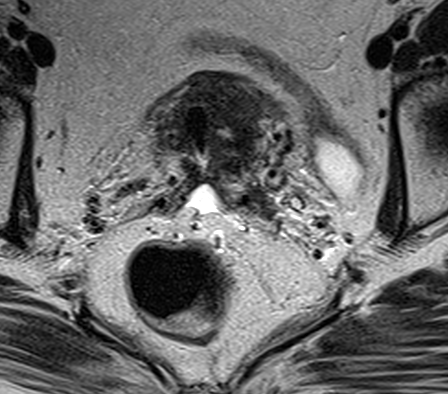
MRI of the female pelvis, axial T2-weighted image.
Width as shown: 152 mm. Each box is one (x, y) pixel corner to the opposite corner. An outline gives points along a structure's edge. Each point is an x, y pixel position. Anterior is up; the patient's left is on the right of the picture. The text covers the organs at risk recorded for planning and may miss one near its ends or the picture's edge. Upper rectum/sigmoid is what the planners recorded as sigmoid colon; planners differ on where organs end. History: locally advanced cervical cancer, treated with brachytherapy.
Organs at risk on this image: the urinary bladder and the rectum.
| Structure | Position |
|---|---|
| urinary bladder | outline 201,32 214,32 271,54 297,72 317,92 322,103 350,135 359,151 363,162 363,199 359,206 339,206 317,181 309,155 306,113 295,96 247,61 221,54 188,52 183,45 184,39 |
| rectum | outline 148,240 197,241 210,247 225,265 230,295 225,317 212,335 173,337 133,311 126,293 126,267 138,245 |